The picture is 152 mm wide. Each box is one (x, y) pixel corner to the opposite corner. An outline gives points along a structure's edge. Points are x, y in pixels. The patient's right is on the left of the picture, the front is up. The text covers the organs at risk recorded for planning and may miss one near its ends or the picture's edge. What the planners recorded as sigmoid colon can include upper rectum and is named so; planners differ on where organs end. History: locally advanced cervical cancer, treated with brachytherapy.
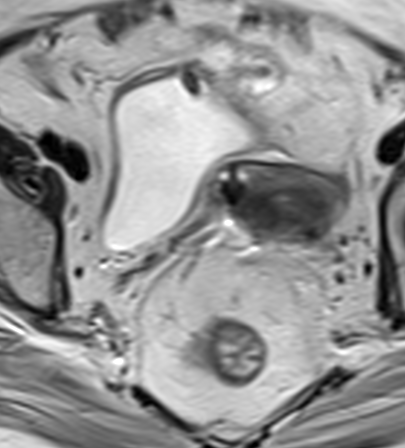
Pelvic MRI, T2-weighted axial section.
This slice includes the bladder and the rectum. The rectum measures 2.1 x 2.4 cm (width x depth). A gap of 39 mm separates the bladder from the rectum on this image.
The bladder is seen at outline 172,65 207,71 213,85 257,120 260,132 242,152 210,158 170,228 143,245 117,251 100,239 100,213 111,178 114,100 126,82.
The rectum occupies outline 222,321 231,321 251,329 263,350 260,370 245,382 231,382 219,376 213,367 210,332.